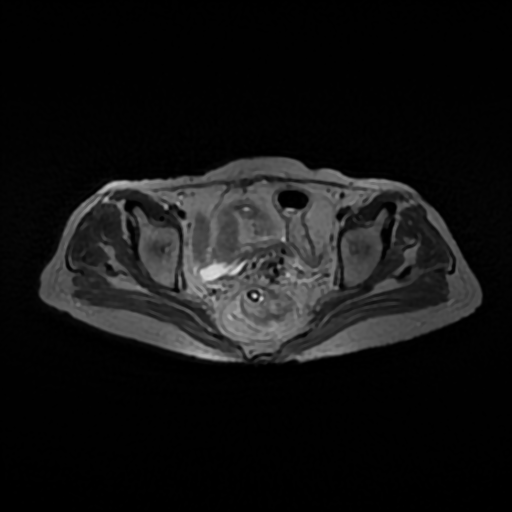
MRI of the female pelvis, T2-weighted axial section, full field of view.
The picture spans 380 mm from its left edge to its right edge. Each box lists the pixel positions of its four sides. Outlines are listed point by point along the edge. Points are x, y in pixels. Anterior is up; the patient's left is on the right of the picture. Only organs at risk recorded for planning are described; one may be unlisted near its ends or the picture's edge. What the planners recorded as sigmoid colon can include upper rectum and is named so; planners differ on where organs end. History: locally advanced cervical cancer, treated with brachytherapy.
Level: about 2 cm above the center of the femoral heads. The rectum measures 40 x 30 mm (width x depth).
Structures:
- Bladder: box left=196, top=200, right=293, bottom=283
- Rectum: box left=242, top=285, right=295, bottom=324